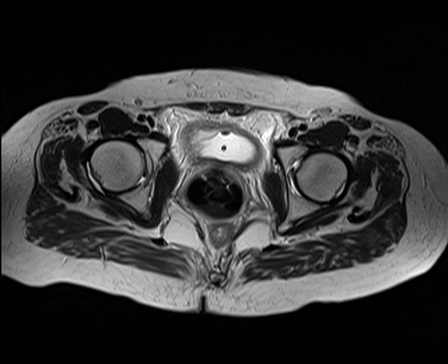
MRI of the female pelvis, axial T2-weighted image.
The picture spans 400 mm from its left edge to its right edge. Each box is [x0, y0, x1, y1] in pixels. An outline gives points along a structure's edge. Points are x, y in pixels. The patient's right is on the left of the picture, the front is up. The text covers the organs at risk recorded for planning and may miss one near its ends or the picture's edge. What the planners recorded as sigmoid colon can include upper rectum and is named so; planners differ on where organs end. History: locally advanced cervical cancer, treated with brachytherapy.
The slice passes near the widest part of the femoral heads. Organs at risk on this image: the urinary bladder, the rectum and both femoral heads. The urinary bladder is 72 x 42 mm in width and depth on this image.
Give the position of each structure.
Urinary bladder: outline 193,121 219,121 245,129 259,140 259,157 248,167 230,161 189,157 182,147 181,135.
The rectum lies at outline 212,224 230,224 233,227 231,234 219,247 214,247 209,237 209,227.
The right femoral head is seen at outline 108,142 126,143 135,147 143,158 139,181 125,191 104,186 91,168 91,160 95,151.
The left femoral head occupies outline 312,154 333,156 346,167 343,181 324,200 311,198 296,182 300,168.